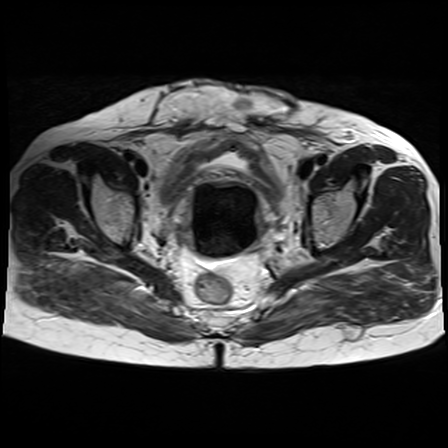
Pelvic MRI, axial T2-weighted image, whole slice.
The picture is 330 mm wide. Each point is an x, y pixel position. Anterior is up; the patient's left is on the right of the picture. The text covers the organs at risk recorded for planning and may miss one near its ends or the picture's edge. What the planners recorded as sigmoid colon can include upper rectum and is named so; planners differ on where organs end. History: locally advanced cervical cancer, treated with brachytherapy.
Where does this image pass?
This image is taken about 2.5 cm above the center of the femoral heads.
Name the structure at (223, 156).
Bladder.
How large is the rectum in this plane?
The rectum measures 27 x 25 mm (width x depth).
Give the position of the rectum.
(214, 290).
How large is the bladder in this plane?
The bladder measures 88 x 54 mm (width x depth).